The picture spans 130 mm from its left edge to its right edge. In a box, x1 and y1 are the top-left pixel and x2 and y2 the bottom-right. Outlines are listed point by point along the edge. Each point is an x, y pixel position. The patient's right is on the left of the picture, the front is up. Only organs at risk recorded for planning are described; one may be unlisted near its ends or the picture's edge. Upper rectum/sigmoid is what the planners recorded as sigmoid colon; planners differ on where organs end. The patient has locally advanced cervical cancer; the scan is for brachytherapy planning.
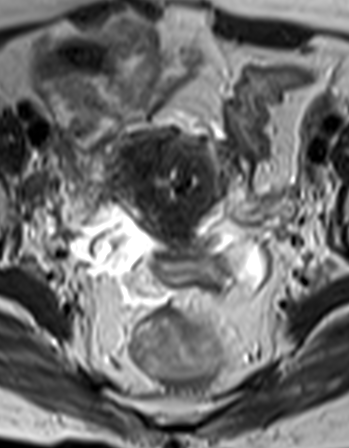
Pelvic MRI for brachytherapy planning, T2-weighted axial section.
Organs at risk on this image: the rectum and the upper rectum/sigmoid colon. The upper rectum/sigmoid colon is seen across the midline.
[{"name": "rectum", "at": "box x1=127 y1=301 x2=229 y2=381"}, {"name": "upper rectum/sigmoid colon", "at": "box x1=152 y1=255 x2=229 y2=288"}]